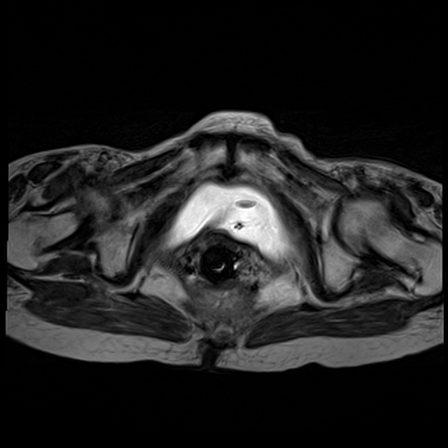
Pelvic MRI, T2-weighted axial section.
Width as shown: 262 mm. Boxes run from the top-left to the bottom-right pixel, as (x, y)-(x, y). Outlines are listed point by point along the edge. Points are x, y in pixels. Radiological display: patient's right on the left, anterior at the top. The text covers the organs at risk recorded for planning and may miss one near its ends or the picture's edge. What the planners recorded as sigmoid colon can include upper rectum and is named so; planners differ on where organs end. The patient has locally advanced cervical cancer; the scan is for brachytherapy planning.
Level: about 1.5 cm caudal to the center of the femoral heads. The bladder measures 82 x 52 mm (width x depth). The rectum is 43 x 26 mm in width and depth here.
The bladder is seen at box (157, 179)-(296, 268).
Rectum: box (186, 280)-(258, 324).